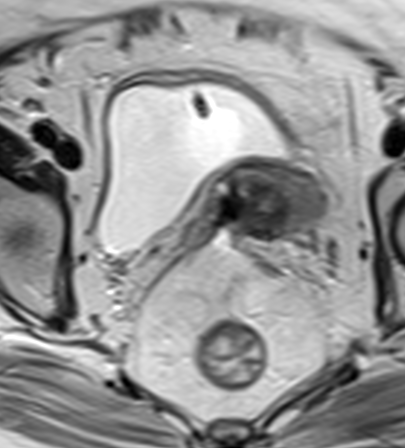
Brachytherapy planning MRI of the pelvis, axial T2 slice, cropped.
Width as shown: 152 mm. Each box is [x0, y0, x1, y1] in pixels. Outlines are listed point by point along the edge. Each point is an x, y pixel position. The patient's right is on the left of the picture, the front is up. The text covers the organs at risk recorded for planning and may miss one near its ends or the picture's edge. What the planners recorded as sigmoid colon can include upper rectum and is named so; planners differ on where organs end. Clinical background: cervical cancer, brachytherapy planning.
The urinary bladder is 74 x 71 mm in width and depth on this image. The rectum measures 25 x 25 mm (width x depth).
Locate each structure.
The urinary bladder occupies box [93, 70, 290, 258].
Rectum: box [201, 320, 266, 386].